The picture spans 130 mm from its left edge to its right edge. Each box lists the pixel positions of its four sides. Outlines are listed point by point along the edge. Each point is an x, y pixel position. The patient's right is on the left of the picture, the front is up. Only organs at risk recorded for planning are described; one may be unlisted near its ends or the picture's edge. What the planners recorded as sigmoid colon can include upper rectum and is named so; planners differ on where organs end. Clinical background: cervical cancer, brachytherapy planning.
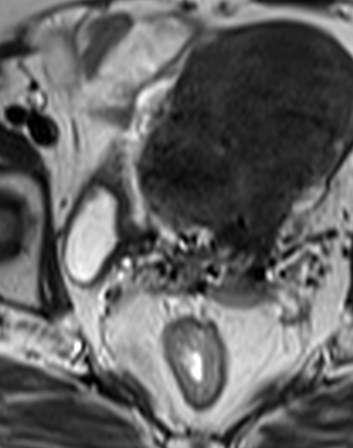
MRI of the female pelvis, axial T2 slice.
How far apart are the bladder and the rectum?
A gap of 27 mm separates the urinary bladder from the rectum on this image.
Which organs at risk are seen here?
Organs at risk on this slice: the urinary bladder and the rectum.
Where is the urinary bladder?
Outline (117, 137) (127, 144) (130, 215) (154, 232) (154, 243) (100, 280) (79, 283) (66, 266) (62, 229).
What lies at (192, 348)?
Rectum.
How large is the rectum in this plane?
The rectum is 2.2 x 3.4 cm in width and depth here.